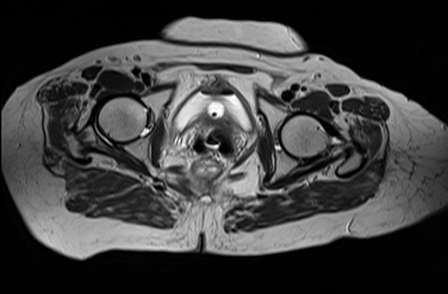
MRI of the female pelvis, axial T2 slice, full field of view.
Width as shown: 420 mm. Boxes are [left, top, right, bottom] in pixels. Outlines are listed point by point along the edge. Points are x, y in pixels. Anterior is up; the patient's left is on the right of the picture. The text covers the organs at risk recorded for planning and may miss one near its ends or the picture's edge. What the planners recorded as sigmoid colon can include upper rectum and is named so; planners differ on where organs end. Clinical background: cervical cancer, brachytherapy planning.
This image is taken near the center of the femoral heads. The rectum measures 2.9 x 2.2 cm (width x depth). In this plane the right femoral head is 4.5 cm across and the left 4.0 cm.
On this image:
- Urinary bladder: outline 219,80 231,86 240,94 249,114 251,126 245,129 230,118 210,118 205,115 174,133 171,126 181,107 198,90
- Rectum: outline 200,158 212,158 217,161 221,167 221,172 212,181 206,181 196,175 192,171 192,165
- Right femoral head: outline 118,97 135,100 144,109 144,122 140,130 130,139 112,139 101,126 104,109
- Left femoral head: outline 294,118 311,118 321,126 322,144 312,154 296,154 284,144 284,128